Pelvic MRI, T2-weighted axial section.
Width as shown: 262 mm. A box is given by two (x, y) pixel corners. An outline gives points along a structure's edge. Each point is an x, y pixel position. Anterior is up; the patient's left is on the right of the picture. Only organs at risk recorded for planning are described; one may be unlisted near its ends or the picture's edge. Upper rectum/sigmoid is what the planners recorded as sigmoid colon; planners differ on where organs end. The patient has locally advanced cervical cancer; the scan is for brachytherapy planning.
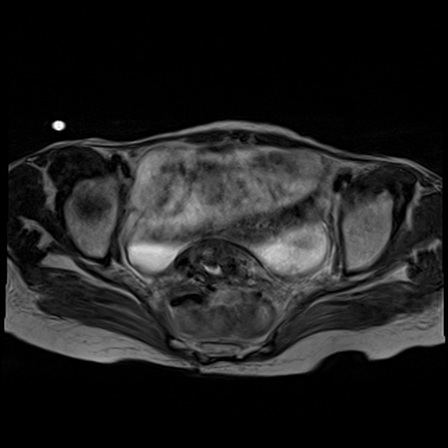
Level: about 3 cm cranial to the center of the femoral heads. The upper rectum/sigmoid colon is seen across the midline. The upper rectum/sigmoid colon comes within 9 mm of the bladder.
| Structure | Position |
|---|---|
| bladder | outline (312, 219) (328, 223) (328, 251) (319, 263) (294, 276) (265, 269) (247, 249) (224, 238) (191, 244) (158, 272) (139, 269) (126, 255) (132, 237) (168, 241) (227, 231) (252, 244) (282, 230) (305, 226) |
| upper rectum/sigmoid colon | box (160, 281)-(276, 336) |